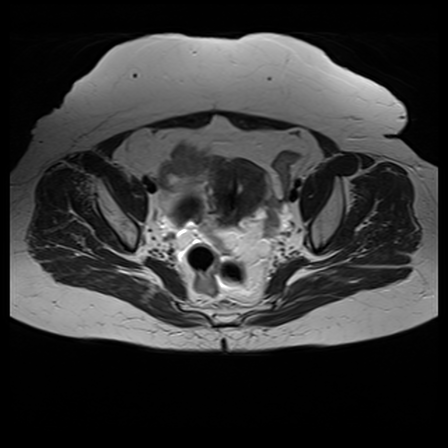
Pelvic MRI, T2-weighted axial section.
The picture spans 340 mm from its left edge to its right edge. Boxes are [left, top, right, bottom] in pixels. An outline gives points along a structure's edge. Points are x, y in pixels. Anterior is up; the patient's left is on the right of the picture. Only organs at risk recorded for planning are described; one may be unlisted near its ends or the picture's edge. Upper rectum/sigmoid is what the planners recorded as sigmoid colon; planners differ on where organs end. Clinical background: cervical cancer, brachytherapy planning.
This image is taken about 4.5 cm cranial to the center of the femoral heads. Organs at risk on this image: the upper rectum/sigmoid colon. The upper rectum/sigmoid colon is seen across the midline.
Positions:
- Upper rectum/sigmoid colon: outline 199,241 214,248 220,255 237,256 245,266 245,282 238,287 221,286 214,297 198,293 193,287 195,273 188,263 188,251